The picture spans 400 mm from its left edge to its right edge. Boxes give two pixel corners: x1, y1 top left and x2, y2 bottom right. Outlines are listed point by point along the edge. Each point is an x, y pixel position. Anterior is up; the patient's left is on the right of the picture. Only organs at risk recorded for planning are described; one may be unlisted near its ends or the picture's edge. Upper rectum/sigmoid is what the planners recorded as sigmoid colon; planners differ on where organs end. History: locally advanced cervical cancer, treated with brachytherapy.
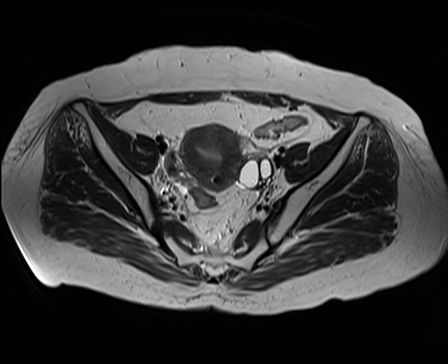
Brachytherapy planning MRI of the pelvis, axial T2 slice, whole slice.
The slice passes about 6 cm cranial to the center of the femoral heads. The upper rectum/sigmoid lies to the patient's right of the midline.
[{"name": "upper rectum/sigmoid", "at": "outline 192,185 206,193 212,193 214,196 214,202 207,207 198,207 189,192 189,188"}]